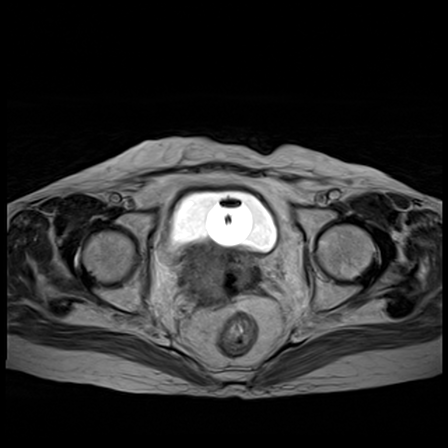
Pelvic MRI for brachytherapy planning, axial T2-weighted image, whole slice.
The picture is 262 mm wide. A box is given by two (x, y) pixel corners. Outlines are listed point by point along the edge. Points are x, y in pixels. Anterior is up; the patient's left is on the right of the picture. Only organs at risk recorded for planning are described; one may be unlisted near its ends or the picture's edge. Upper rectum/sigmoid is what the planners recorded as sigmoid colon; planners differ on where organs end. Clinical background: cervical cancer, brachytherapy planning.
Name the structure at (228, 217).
Urinary bladder.
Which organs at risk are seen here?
This slice includes the urinary bladder, the rectum and both femoral heads.
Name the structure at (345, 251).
Left femoral head.
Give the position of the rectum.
Outline (238, 312) (252, 317) (258, 325) (258, 332) (251, 349) (245, 354) (231, 356) (219, 350) (217, 339) (226, 321).
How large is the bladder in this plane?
The urinary bladder measures 7.1 x 4.3 cm (width x depth).
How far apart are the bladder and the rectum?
A gap of 36 mm separates the urinary bladder from the rectum on this image.